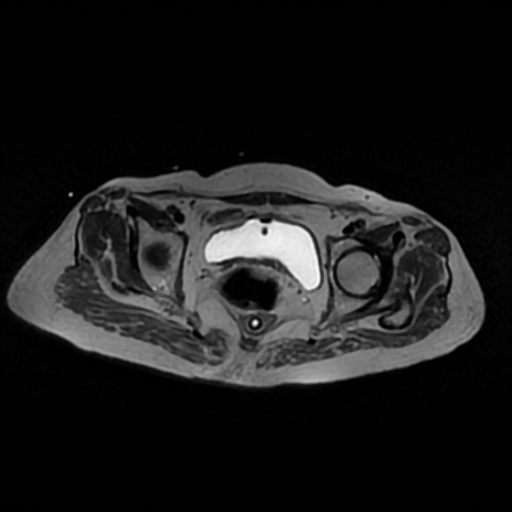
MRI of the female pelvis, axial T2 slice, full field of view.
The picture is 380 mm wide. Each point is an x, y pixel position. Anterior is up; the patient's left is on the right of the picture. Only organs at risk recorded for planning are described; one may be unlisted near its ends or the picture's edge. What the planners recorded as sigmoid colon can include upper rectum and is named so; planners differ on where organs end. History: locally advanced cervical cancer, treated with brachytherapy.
Level: about 0.5 cm cranial to the center of the femoral heads. The urinary bladder measures 90 x 59 mm (width x depth).
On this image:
- Urinary bladder: (266, 239)
- Rectum: (256, 324)
- Left femoral head: (358, 272)